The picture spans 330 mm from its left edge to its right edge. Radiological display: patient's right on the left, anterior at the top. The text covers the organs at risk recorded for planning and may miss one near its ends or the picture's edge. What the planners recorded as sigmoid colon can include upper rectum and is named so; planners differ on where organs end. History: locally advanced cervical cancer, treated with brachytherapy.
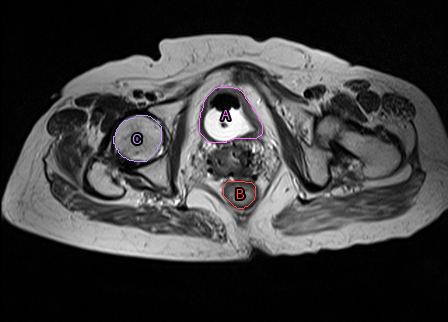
Brachytherapy planning MRI of the pelvis, axial T2-weighted image, with lettered outlines.
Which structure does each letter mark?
A: bladder
B: rectum
C: right femoral head
This image is taken about 1.5 cm below the center of the femoral heads. The bladder is 4.7 x 4.1 cm in width and depth on this image.